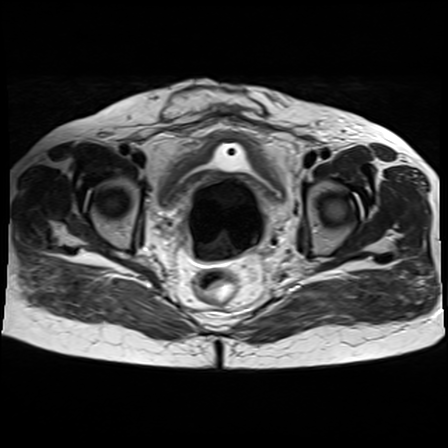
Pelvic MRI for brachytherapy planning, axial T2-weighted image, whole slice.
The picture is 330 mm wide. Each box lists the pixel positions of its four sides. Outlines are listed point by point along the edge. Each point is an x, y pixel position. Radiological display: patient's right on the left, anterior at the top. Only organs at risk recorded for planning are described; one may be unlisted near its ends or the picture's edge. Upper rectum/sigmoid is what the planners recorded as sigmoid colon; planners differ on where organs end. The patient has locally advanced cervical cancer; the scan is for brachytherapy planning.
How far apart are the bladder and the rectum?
A gap of 52 mm separates the urinary bladder from the rectum on this image.
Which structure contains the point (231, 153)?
Urinary bladder.
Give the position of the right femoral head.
Outline (111, 195) (115, 195) (118, 196) (121, 200) (121, 205) (119, 207) (115, 210) (109, 210) (107, 209) (104, 203) (105, 198).
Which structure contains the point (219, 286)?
Rectum.
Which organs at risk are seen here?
This slice includes the urinary bladder, the rectum and both femoral heads.
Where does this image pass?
Level: about 1.5 cm cranial to the center of the femoral heads.